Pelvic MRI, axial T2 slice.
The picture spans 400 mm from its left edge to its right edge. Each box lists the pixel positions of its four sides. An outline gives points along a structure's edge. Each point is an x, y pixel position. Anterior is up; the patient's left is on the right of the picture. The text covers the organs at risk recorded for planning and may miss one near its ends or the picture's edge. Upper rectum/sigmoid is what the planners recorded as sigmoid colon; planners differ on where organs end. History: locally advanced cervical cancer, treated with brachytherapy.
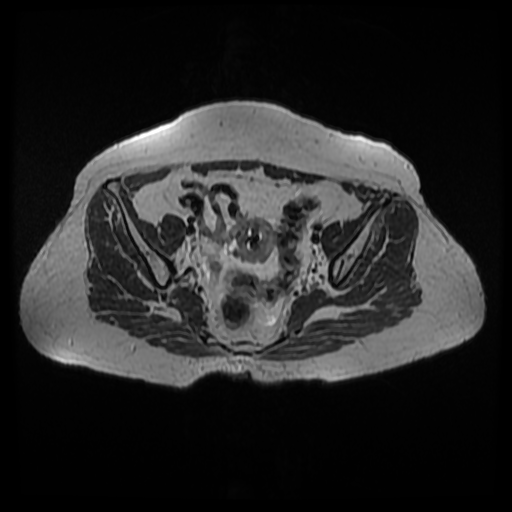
The slice passes about 4.5 cm above the center of the femoral heads. The upper rectum/sigmoid lies across the midline.
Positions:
- Upper rectum/sigmoid: outline (301, 195) (317, 197) (320, 207) (302, 231) (296, 250) (300, 260) (297, 277) (275, 300) (254, 300) (242, 326) (226, 327) (219, 307) (225, 277) (229, 274) (251, 274) (266, 280) (282, 271) (276, 246) (278, 225) (286, 205)